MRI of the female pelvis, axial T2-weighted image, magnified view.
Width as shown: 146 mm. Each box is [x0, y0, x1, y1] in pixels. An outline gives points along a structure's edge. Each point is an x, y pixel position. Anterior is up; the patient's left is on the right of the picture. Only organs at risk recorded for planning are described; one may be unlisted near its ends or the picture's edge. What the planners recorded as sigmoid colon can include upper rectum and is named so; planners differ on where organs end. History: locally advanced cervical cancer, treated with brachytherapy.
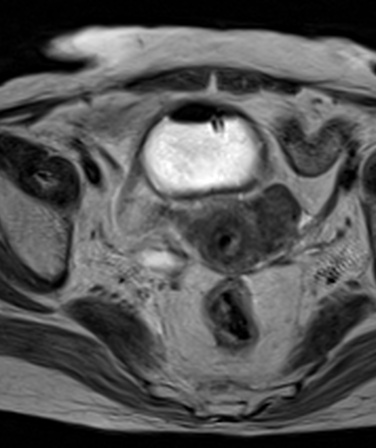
The urinary bladder is 51 x 38 mm in width and depth on this image. The rectum is 20 x 28 mm in width and depth here.
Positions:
- Urinary bladder: box [137, 99, 267, 198]
- Rectum: box [205, 277, 255, 347]